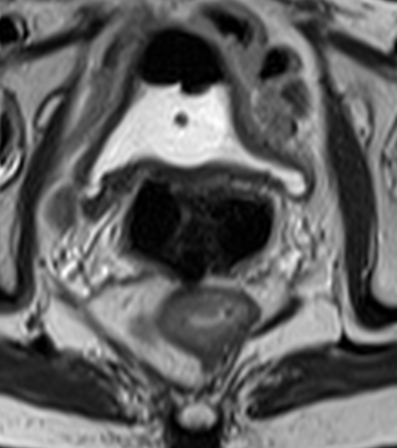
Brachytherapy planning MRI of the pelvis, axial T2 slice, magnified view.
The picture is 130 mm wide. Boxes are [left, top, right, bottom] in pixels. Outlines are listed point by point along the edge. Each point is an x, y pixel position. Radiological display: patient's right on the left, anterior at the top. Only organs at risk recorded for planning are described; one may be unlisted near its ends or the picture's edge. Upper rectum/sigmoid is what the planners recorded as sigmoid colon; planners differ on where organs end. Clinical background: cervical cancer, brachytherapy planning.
Organs at risk on this slice: the bladder and the rectum. The bladder measures 7.5 x 6.0 cm (width x depth). A gap of 37 mm separates the bladder from the rectum on this image.
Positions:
- Bladder: outline 158,28 189,28 225,51 249,138 306,172 306,192 209,162 145,162 122,175 95,209 81,205 81,162 95,148 142,45
- Rectum: outline 182,292 245,296 252,302 252,322 219,366 202,366 162,332 162,312